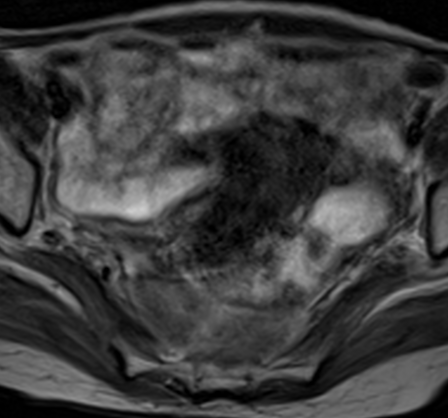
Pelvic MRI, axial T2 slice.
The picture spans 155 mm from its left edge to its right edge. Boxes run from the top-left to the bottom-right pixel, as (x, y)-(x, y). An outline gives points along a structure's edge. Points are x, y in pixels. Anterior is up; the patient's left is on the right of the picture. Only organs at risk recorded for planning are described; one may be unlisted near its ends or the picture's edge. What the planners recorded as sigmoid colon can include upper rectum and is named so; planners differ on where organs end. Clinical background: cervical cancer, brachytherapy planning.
The upper rectum/sigmoid colon is seen across the midline.
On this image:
- Upper rectum/sigmoid colon: outline (136, 242) (147, 247) (164, 242) (221, 304) (242, 311) (304, 308) (311, 322) (301, 334) (256, 356) (195, 351) (173, 339) (131, 289) (126, 256)